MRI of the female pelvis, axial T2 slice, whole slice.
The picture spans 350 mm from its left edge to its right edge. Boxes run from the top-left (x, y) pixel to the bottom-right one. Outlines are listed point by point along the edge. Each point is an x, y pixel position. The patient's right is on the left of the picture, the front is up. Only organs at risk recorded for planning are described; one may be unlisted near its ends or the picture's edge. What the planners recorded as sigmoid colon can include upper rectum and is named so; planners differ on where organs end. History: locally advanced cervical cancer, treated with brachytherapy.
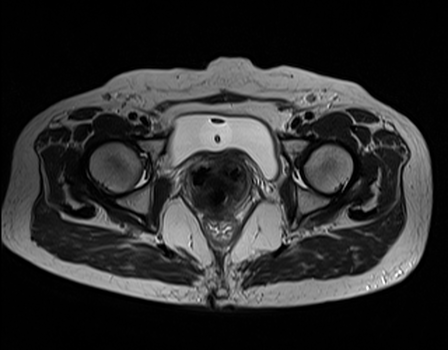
This image is taken about 1 cm above the center of the femoral heads. A gap of 40 mm separates the bladder from the rectum on this image.
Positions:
- Bladder: outline 213,109 226,109 230,115 258,116 268,125 279,161 277,174 273,178 266,178 252,157 237,147 200,150 177,165 171,163 168,137 172,132 172,121 181,114
- Rectum: outline 209,216 214,219 234,219 237,221 235,233 226,244 217,244 207,235 206,219
- Right femoral head: outline 111,140 122,142 139,157 139,177 136,184 128,191 115,192 105,189 88,168 88,157 91,151 95,147 105,146
- Left femoral head: outline 325,144 338,147 350,157 349,179 338,191 317,191 303,177 307,157